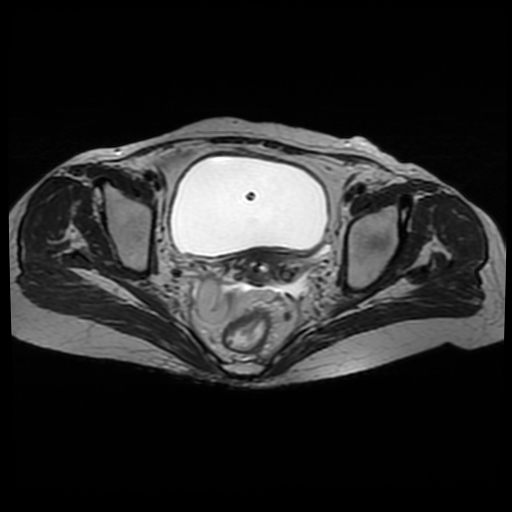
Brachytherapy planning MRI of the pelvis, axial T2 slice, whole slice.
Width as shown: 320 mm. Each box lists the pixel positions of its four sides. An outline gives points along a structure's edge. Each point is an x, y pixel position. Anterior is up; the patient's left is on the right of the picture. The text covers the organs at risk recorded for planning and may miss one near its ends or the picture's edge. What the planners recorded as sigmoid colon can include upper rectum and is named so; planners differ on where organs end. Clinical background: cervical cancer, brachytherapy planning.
This image is taken about 2 cm above the center of the femoral heads. This slice includes the bladder and the rectum. The rectum is 2.9 x 2.9 cm in width and depth here.
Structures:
- Bladder: outline (215, 151) (291, 161) (316, 176) (326, 190) (330, 208) (326, 232) (319, 245) (305, 252) (259, 249) (209, 259) (181, 254) (174, 247) (169, 230) (176, 183) (188, 166)
- Rectum: outline (256, 307) (266, 310) (269, 315) (269, 327) (264, 341) (252, 352) (237, 352) (225, 347) (223, 343) (225, 328)